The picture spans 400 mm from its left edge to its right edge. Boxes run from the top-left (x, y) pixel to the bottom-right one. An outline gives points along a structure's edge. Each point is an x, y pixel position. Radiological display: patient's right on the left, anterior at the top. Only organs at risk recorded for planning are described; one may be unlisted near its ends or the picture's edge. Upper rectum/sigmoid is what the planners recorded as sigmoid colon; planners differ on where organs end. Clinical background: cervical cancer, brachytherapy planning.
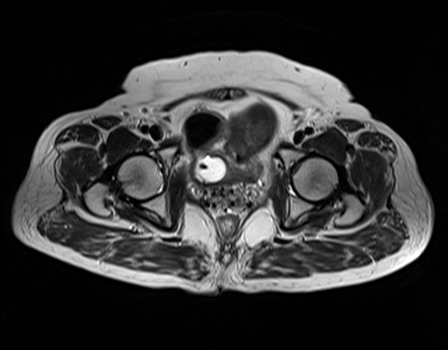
Pelvic MRI for brachytherapy planning, axial T2 slice, whole slice.
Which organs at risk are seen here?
Organs at risk on this image: the urinary bladder and the rectum.
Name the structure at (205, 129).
Urinary bladder.
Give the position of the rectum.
Box (217, 216) to (240, 237).
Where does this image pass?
The slice passes near the widest part of the femoral heads.
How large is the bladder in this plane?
The urinary bladder is 71 x 71 mm in width and depth on this image.